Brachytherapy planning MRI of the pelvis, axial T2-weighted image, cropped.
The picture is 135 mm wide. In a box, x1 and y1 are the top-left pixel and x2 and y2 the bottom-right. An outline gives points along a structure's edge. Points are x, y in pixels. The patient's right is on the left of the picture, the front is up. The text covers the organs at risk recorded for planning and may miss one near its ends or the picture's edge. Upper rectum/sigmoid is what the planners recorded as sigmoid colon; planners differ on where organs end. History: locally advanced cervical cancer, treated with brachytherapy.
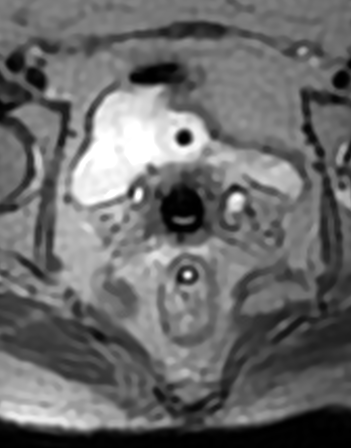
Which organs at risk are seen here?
Organs at risk on this image: the bladder and the rectum.
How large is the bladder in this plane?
The bladder measures 9.5 x 5.7 cm (width x depth).
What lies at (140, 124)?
Bladder.
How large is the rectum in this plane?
The rectum is 2.2 x 3.6 cm in width and depth here.
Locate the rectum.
Outline 184,253 205,259 214,272 211,326 195,345 168,341 157,318 161,282.